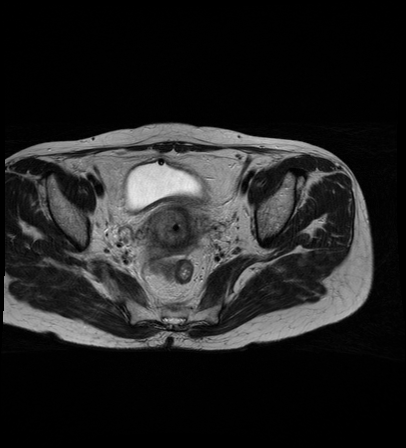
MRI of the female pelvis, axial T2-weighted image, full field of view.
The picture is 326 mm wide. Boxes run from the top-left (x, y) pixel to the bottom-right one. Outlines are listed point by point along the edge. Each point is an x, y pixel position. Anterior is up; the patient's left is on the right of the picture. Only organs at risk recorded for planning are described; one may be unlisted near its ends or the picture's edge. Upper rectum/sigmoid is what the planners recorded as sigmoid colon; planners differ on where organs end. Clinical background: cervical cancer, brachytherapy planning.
The slice passes about 3 cm above the center of the femoral heads. The upper rectum/sigmoid colon lies across the midline.
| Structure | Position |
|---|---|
| bladder | outline 159,158 205,180 209,186 207,198 200,203 192,203 165,197 137,212 128,210 124,205 124,178 128,168 |
| upper rectum/sigmoid colon | outline 149,242 162,246 168,260 188,260 192,264 191,278 185,283 176,283 152,272 146,264 146,245 |